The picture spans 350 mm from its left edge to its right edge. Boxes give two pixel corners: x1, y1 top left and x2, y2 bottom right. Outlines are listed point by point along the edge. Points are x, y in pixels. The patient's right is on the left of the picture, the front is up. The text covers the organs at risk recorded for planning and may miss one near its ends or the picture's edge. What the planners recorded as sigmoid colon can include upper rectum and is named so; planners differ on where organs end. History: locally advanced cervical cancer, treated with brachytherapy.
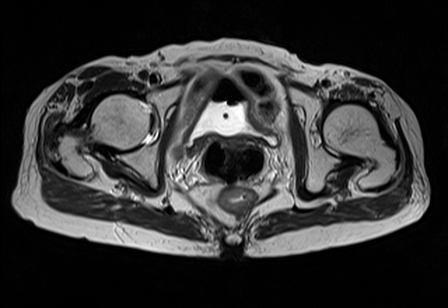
Pelvic MRI, axial T2 slice, whole slice.
This image is taken about 1 cm caudal to the center of the femoral heads. Organs at risk on this slice: the bladder and the rectum. The bladder measures 7.8 x 6.5 cm (width x depth). The rectum is 3.1 x 2.4 cm in width and depth here. The bladder and the rectum lie 33 mm apart at their closest.
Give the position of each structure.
Bladder: outline 223,76 233,79 251,95 252,112 268,129 275,130 280,140 270,147 244,135 213,133 202,140 192,157 186,157 182,153 182,137.
Rectum: box x1=218 y1=186 x2=257 y2=216.